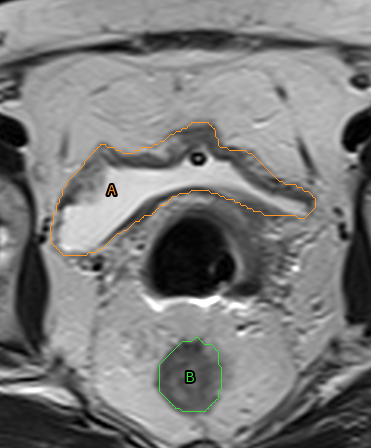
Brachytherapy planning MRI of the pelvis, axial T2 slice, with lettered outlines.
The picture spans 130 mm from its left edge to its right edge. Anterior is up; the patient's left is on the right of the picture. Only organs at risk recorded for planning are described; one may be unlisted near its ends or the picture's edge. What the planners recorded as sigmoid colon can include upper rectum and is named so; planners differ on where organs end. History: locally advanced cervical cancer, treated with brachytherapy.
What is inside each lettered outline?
A: urinary bladder
B: rectum
The rectum is 22 x 26 mm in width and depth here.